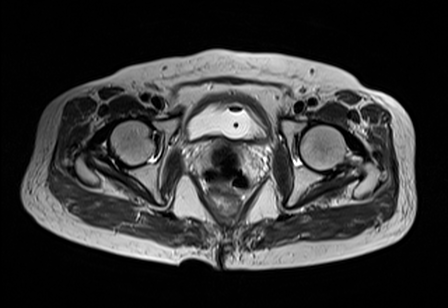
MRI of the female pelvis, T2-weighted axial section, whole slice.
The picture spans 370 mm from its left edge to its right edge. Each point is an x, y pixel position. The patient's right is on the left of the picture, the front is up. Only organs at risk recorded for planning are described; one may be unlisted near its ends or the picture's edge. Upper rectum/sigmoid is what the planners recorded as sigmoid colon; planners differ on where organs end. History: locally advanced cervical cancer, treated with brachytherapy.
Level: near the widest part of the femoral heads. The rectum measures 2.9 x 2.4 cm (width x depth). In this plane the right femoral head is 4.1 cm across and the left 4.3 cm.
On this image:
- Urinary bladder: (233, 114)
- Rectum: (227, 203)
- Right femoral head: (132, 140)
- Left femoral head: (322, 147)